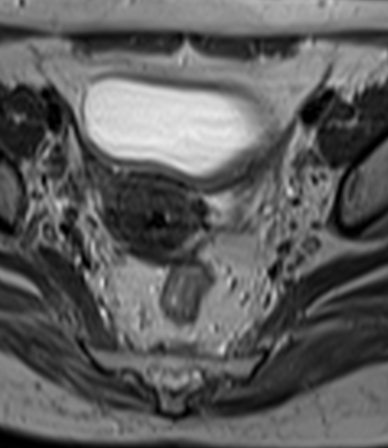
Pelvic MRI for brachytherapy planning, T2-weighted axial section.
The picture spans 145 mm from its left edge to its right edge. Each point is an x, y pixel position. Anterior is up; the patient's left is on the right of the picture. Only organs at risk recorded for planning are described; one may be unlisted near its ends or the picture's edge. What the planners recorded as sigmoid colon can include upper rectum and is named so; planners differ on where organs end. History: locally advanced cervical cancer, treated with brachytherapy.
Organs at risk on this slice: the bladder and the rectum. The bladder measures 71 x 40 mm (width x depth).
The bladder lies at (196, 128).
The rectum lies at (187, 284).